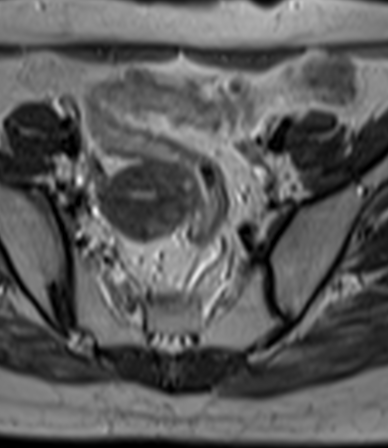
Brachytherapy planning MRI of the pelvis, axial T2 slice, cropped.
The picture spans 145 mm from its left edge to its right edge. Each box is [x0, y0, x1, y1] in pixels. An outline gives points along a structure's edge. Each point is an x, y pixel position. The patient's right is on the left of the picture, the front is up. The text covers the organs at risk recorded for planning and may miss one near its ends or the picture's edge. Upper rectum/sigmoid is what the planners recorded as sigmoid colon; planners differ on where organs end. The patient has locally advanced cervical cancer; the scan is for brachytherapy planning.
The upper rectum/sigmoid lies across the midline.
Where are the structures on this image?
The upper rectum/sigmoid lies at outline 115,86 161,86 203,99 213,109 206,122 151,105 125,105 112,115 122,131 174,141 219,174 222,209 200,239 187,232 203,200 190,174 144,154 109,151 89,131 92,102.